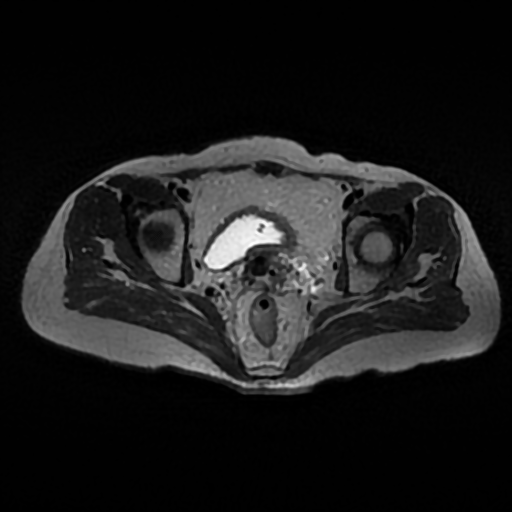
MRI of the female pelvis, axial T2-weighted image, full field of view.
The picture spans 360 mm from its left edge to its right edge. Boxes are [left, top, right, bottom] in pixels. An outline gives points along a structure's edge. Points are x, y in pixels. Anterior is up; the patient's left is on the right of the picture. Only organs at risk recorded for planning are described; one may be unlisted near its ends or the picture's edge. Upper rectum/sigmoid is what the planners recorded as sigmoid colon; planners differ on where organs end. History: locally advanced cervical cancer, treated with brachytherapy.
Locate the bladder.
Outline 253,205 257,206 260,212 272,212 278,215 294,228 297,235 295,248 257,246 234,267 212,269 204,265 201,256 209,238 215,232 216,224 223,218.
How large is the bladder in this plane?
The bladder is 68 x 46 mm in width and depth on this image.
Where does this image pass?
The slice passes about 2 cm above the center of the femoral heads.
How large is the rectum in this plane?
The rectum is 19 x 37 mm in width and depth here.
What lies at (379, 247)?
Left femoral head.
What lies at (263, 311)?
Rectum.